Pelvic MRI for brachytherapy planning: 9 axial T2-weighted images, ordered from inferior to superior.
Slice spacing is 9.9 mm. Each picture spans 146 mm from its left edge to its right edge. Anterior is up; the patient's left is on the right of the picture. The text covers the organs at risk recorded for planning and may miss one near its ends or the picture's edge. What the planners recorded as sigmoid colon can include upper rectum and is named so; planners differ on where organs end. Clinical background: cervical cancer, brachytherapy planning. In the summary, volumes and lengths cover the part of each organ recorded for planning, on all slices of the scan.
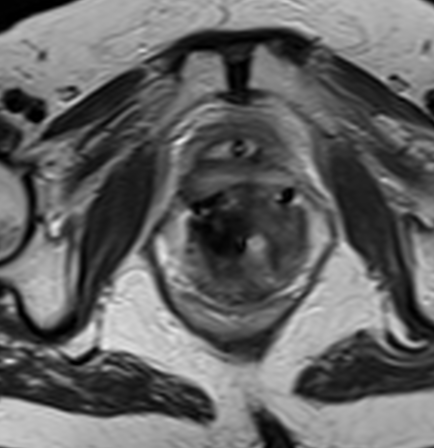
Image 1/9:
This slice includes the rectum. The rectum measures 37 x 13 mm (width x depth).
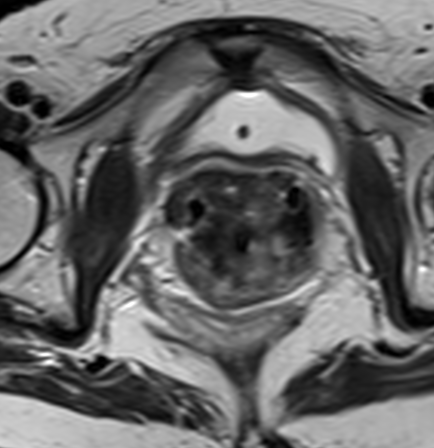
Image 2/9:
Organs at risk on this image: the urinary bladder and the rectum. The urinary bladder measures 62 x 35 mm (width x depth).
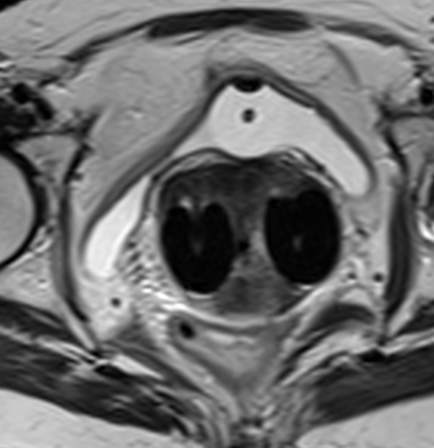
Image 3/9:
This slice includes the urinary bladder and the rectum. The urinary bladder is 100 x 75 mm in width and depth on this image. A gap of 23 mm separates the urinary bladder from the rectum on this image.
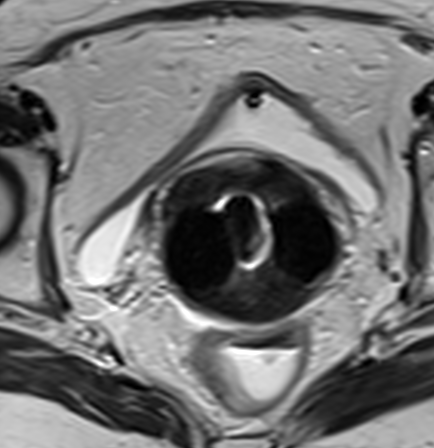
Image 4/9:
Organs at risk on this image: the urinary bladder and the rectum.
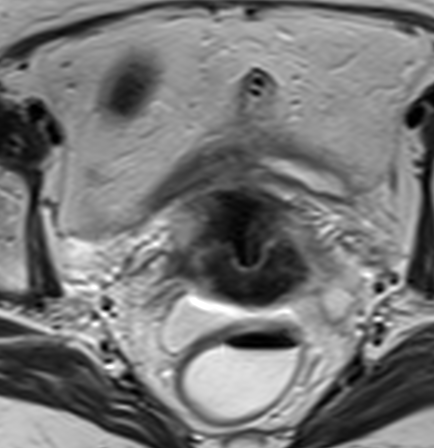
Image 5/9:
Organs at risk on this slice: the urinary bladder and the rectum. The rectum is 42 x 36 mm in width and depth here.
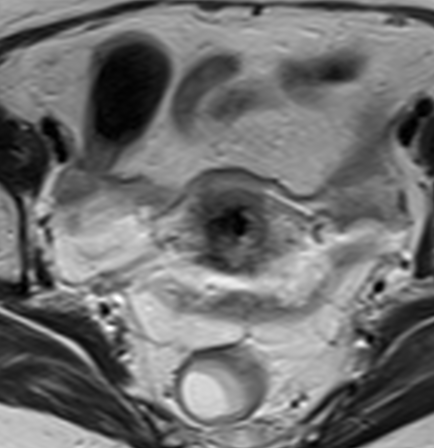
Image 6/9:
This slice includes the rectum. The rectum is 31 x 27 mm in width and depth here.
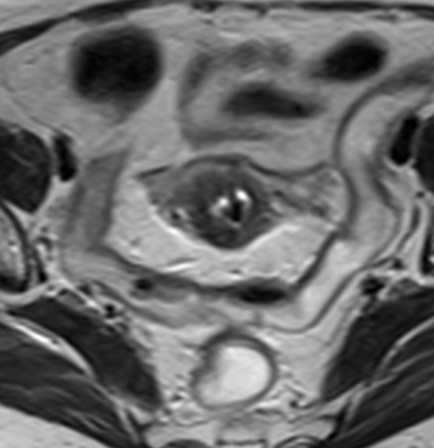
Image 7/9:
This slice includes the rectum.
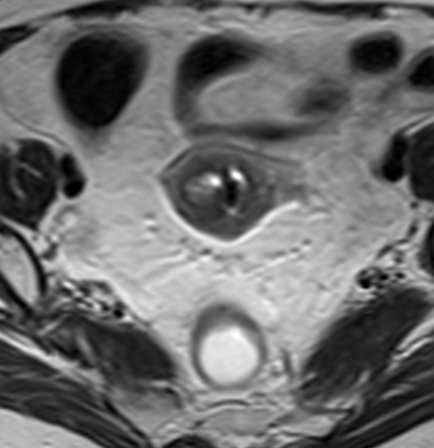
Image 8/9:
Organs at risk on this image: the rectum.
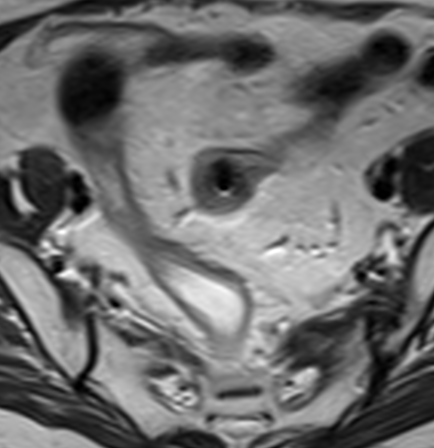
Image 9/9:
This slice includes the upper rectum/sigmoid colon. The upper rectum/sigmoid colon is seen to the patient's right of the midline.
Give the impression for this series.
Urinary bladder, as recorded: about 68 mL, 4.6 cm tall. Rectum, recorded part: about 50 mL over 7.9 cm. Upper rectum/sigmoid colon, recorded part: about 17 mL over 1.6 cm in height. The rectum is deepest on image 5 (36 mm front to back).